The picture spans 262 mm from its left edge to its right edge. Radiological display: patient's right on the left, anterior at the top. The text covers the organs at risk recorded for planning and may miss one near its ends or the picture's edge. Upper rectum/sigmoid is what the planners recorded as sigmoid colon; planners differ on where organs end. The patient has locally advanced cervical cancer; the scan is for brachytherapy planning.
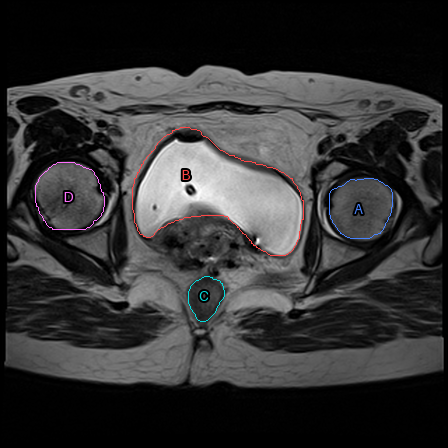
MRI of the female pelvis, axial T2-weighted image, with lettered outlines.
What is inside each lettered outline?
A: left femoral head
B: bladder
C: rectum
D: right femoral head
This image is taken about 0.5 cm cranial to the center of the femoral heads. The rectum measures 22 x 27 mm (width x depth). The bladder and the rectum lie 29 mm apart at their closest.